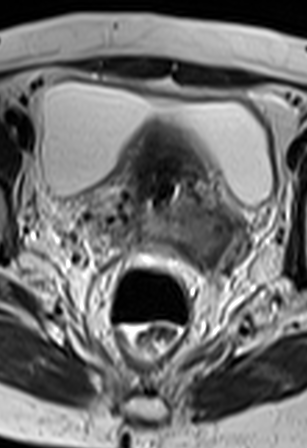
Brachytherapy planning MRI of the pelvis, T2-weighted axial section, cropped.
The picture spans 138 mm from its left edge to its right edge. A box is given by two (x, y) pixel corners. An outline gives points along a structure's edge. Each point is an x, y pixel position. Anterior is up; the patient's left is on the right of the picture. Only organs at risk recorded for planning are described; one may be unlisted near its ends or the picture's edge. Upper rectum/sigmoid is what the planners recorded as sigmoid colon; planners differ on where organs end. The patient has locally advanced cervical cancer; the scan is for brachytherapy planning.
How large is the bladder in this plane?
The urinary bladder measures 10.6 x 5.6 cm (width x depth).
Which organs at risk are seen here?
Organs at risk on this image: the urinary bladder and the rectum.
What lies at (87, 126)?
Urinary bladder.
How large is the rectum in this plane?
The rectum measures 3.5 x 4.6 cm (width x depth).
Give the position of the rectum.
Box (111, 264)-(188, 366).